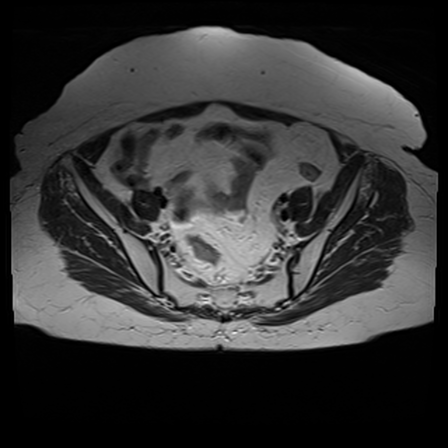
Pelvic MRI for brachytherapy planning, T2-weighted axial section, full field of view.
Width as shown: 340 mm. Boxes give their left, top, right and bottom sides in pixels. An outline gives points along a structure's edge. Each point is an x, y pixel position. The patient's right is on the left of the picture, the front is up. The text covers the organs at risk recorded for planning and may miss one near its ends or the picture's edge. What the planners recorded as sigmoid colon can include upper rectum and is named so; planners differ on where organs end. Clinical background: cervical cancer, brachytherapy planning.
The slice passes about 7 cm above the center of the femoral heads. The upper rectum/sigmoid colon is seen to the patient's right of the midline.
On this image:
- Upper rectum/sigmoid colon: box left=186, top=234, right=219, bottom=264